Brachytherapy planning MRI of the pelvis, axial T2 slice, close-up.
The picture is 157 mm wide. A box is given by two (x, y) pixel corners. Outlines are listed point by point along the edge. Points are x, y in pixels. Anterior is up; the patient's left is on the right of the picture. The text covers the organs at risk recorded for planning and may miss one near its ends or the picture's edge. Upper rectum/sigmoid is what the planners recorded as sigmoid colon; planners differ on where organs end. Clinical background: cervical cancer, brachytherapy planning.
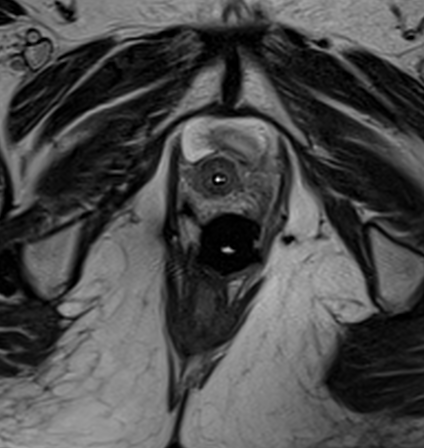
The bladder is 1.8 x 1.4 cm in width and depth on this image.
Bladder: box (216, 126)-(264, 162).